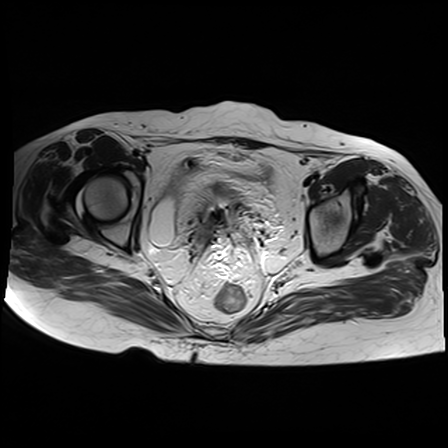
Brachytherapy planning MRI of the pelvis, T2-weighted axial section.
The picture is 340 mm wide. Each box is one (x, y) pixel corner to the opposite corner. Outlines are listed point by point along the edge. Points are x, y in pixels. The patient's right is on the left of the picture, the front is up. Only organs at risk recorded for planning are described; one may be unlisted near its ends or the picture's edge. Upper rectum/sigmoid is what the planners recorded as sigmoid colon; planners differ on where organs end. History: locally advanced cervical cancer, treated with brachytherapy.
The slice passes about 1 cm cranial to the center of the femoral heads. Organs at risk on this slice: the urinary bladder, the rectum and the right femoral head. The urinary bladder is 9.6 x 7.0 cm in width and depth on this image. The rectum measures 2.3 x 2.4 cm (width x depth). A gap of 50 mm separates the urinary bladder from the rectum on this image.
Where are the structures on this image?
The urinary bladder lies at outline 184,156 193,156 209,164 255,177 263,175 269,165 272,177 266,182 252,184 205,170 193,177 181,193 174,240 165,247 158,247 147,240 150,210 168,182 174,167.
Rectum: outline 226,282 244,290 244,305 237,312 223,312 214,304 216,296.
The right femoral head lies at outline 100,178 118,181 126,189 128,203 118,217 95,217 86,209 86,192 90,185.